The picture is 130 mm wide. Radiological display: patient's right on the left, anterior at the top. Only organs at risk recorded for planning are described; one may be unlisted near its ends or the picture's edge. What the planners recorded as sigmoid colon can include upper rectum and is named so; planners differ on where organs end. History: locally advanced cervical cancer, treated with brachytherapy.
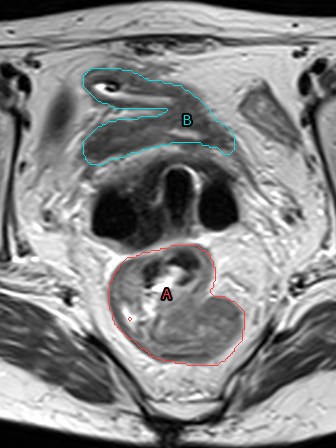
Brachytherapy planning MRI of the pelvis, axial T2-weighted image, with some structures outlined and lettered.
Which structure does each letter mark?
A: rectum
B: bladder
The bladder measures 59 x 38 mm (width x depth). The rectum is 52 x 47 mm in width and depth here.